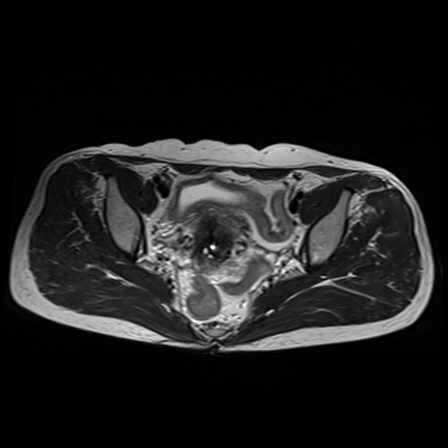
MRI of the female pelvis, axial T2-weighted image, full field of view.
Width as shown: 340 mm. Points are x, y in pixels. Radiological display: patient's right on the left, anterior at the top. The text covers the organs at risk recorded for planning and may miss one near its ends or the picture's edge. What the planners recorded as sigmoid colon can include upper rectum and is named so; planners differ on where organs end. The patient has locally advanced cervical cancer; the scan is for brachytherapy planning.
This image is taken about 3 cm above the center of the femoral heads. Organs at risk on this image: the bladder and the upper rectum/sigmoid. This slice cuts the upper rectum/sigmoid in two places.
Positions:
- Bladder: (192, 193)
- Upper rectum/sigmoid (part 1): (206, 301)
- Upper rectum/sigmoid (part 2): (256, 268)